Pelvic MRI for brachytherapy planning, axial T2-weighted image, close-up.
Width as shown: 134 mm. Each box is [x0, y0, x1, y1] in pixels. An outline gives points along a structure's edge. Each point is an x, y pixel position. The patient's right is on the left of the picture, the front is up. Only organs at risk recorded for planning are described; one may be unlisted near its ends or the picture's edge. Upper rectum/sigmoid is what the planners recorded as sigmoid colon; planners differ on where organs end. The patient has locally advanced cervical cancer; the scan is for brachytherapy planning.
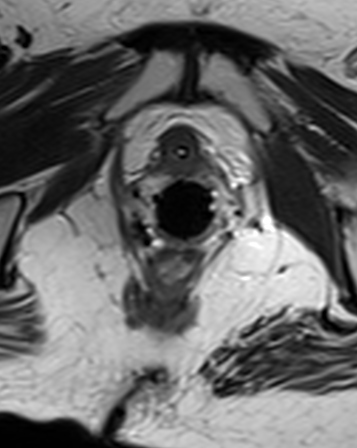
Organs at risk on this image: the rectum. The rectum measures 20 x 13 mm (width x depth).
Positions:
- Rectum: box [150, 251, 202, 284]